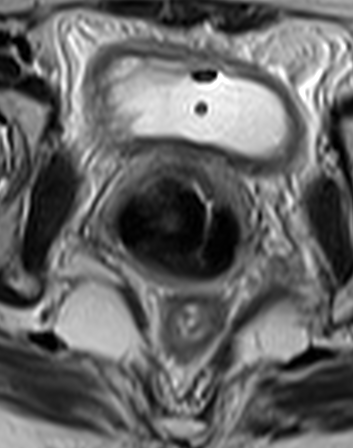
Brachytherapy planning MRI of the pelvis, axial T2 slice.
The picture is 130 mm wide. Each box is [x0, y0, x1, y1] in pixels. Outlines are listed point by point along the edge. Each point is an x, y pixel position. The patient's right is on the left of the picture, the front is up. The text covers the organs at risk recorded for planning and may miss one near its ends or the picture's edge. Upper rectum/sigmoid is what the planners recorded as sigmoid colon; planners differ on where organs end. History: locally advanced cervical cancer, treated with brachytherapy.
This slice includes the bladder and the rectum. The bladder measures 7.9 x 4.8 cm (width x depth). The rectum is 2.5 x 2.5 cm in width and depth here.
The bladder is seen at box [88, 44, 302, 172].
The rectum occupies box [160, 296, 227, 363].